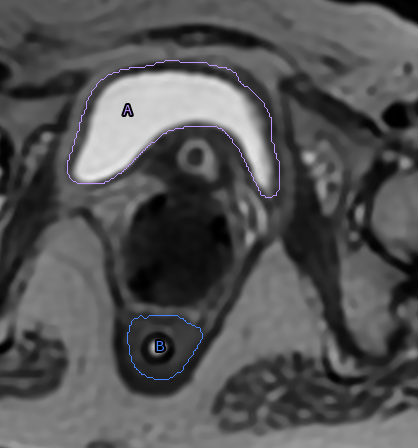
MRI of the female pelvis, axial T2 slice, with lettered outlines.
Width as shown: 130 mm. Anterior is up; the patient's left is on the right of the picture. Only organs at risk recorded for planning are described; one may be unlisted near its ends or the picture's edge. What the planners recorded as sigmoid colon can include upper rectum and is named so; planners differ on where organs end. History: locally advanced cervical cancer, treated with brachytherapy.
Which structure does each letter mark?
A: bladder
B: rectum
The bladder measures 66 x 43 mm (width x depth).